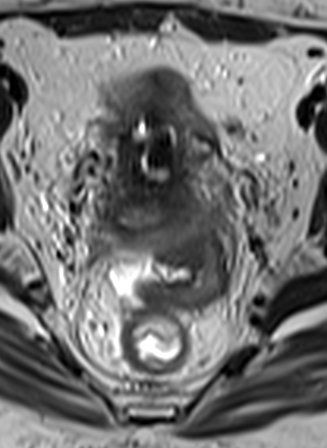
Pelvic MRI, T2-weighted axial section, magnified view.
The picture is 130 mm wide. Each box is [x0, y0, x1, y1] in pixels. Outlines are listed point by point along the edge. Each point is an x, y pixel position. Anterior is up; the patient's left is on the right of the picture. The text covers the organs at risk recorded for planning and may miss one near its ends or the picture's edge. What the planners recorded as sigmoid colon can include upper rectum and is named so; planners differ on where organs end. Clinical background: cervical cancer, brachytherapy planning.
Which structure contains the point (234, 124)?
Bladder.
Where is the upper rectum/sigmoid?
Box [126, 230, 226, 371].
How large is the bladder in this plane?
The bladder is 9 x 9 mm in width and depth on this image.
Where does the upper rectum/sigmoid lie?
The upper rectum/sigmoid lies across the midline.
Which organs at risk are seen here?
Organs at risk on this slice: the bladder and the upper rectum/sigmoid.